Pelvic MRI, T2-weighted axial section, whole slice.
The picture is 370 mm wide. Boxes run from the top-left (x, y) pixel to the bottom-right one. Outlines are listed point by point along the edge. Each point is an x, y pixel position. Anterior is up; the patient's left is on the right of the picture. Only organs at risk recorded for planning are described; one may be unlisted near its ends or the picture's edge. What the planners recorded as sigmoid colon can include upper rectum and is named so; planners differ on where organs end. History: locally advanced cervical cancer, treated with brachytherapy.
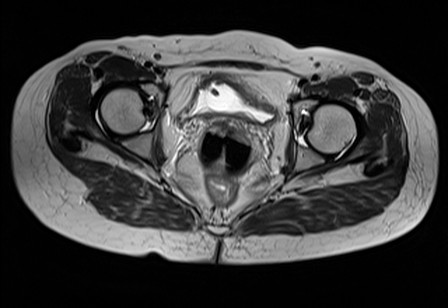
Level: about 0.5 cm above the center of the femoral heads. Organs at risk on this image: the urinary bladder, the rectum and both femoral heads. A gap of 48 mm separates the urinary bladder from the rectum on this image.
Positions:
- Urinary bladder: outline 212,73 228,76 248,93 275,107 276,116 270,122 261,123 230,114 200,112 186,121 179,121 178,112 200,81
- Rectum: outline 206,175 212,175 227,182 234,182 237,185 237,191 228,203 220,205 212,198 205,181
- Right femoral head: outline 116,88 133,90 142,102 142,125 130,132 115,132 101,112 104,97
- Left femoral head: outline 322,105 340,105 353,119 353,139 339,151 319,151 310,143 314,112